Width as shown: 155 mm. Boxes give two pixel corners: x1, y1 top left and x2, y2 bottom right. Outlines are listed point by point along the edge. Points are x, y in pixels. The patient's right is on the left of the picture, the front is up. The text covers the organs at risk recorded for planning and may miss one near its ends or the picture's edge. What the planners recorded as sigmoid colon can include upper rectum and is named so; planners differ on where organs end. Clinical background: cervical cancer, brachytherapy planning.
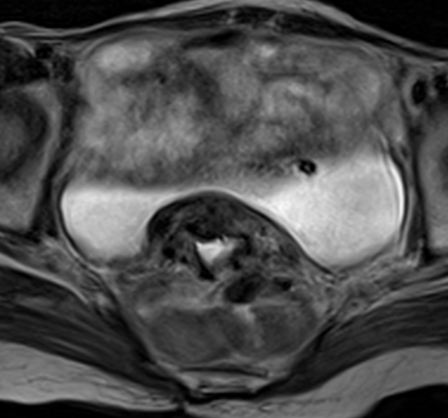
Pelvic MRI for brachytherapy planning, T2-weighted axial section.
The urinary bladder is 121 x 45 mm in width and depth on this image. The upper rectum/sigmoid lies across the midline. The upper rectum/sigmoid lies 10 mm from the urinary bladder.
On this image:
- Urinary bladder: outline 360,140 384,145 403,169 408,214 384,249 351,268 306,256 270,216 225,190 188,190 169,199 133,256 100,261 60,225 60,197 83,173 143,180 230,173 251,180 306,157 346,154
- Upper rectum/sigmoid: outline 263,273 282,273 313,306 311,327 287,348 237,353 216,360 171,360 159,348 136,304 136,292 143,285 176,285 216,304 237,285